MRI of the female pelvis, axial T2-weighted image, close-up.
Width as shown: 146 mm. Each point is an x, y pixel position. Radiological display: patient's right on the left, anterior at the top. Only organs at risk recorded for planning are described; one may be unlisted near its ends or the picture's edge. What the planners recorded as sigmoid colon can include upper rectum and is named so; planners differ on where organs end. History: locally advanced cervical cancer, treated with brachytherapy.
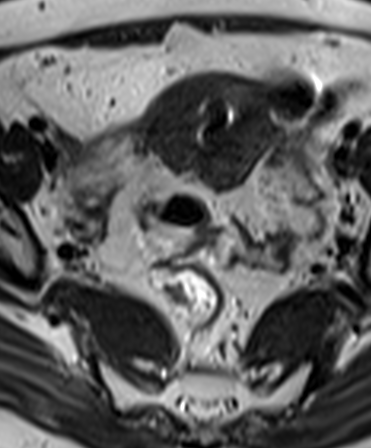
This slice includes the upper rectum/sigmoid.
On this image:
- Upper rectum/sigmoid: (173, 224)